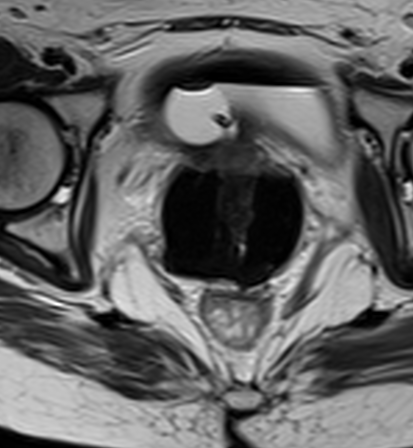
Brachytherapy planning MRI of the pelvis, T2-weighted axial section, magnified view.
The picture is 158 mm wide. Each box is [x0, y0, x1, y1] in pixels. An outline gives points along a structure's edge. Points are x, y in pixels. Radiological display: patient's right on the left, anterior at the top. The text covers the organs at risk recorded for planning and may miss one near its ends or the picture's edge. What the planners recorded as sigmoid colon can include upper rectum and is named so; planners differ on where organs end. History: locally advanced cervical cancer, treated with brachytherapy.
This slice includes the urinary bladder and the rectum.
[{"name": "urinary bladder", "at": "box [139, 47, 344, 166]"}, {"name": "rectum", "at": "box [200, 292, 269, 346]"}]